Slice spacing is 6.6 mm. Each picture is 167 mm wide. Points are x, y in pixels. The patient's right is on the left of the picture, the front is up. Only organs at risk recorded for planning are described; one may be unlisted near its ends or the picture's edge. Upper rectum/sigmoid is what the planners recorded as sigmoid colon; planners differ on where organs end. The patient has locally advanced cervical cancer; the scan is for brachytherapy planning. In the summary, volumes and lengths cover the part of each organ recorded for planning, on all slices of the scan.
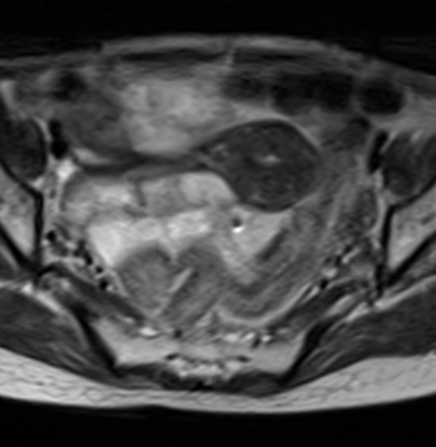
MRI of the female pelvis: 12 axial T2-weighted images, ordered from superior to inferior.
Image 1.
Points: upper rectum/sigmoid colon (205, 278). The upper rectum/sigmoid colon is seen across the midline.
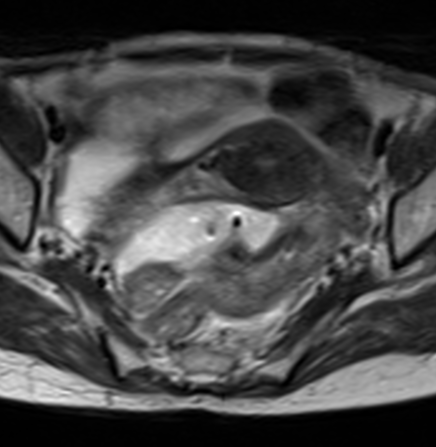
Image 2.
Points: bladder (137, 124), upper rectum/sigmoid colon (175, 301). The upper rectum/sigmoid colon lies across the midline.
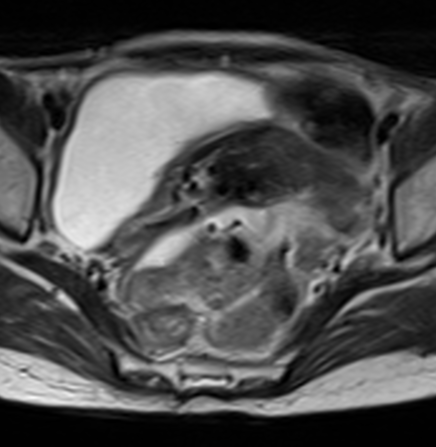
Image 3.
Points: bladder (129, 129), rectum (177, 303). The bladder measures 87 x 70 mm (width x depth).
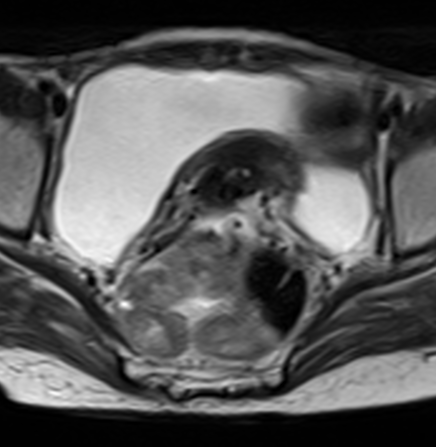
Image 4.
Points: bladder (134, 129), rectum (235, 301). The rectum measures 72 x 49 mm (width x depth).
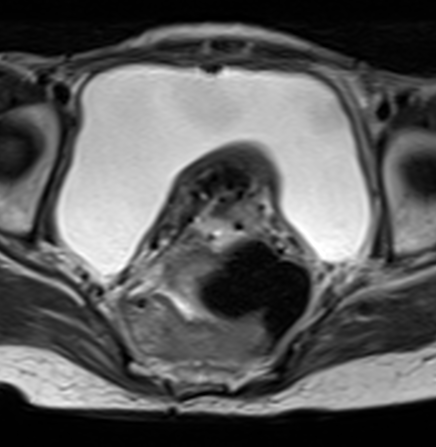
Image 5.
Points: bladder (140, 124), rectum (228, 301). The bladder measures 121 x 84 mm (width x depth). The rectum is 74 x 46 mm in width and depth here.
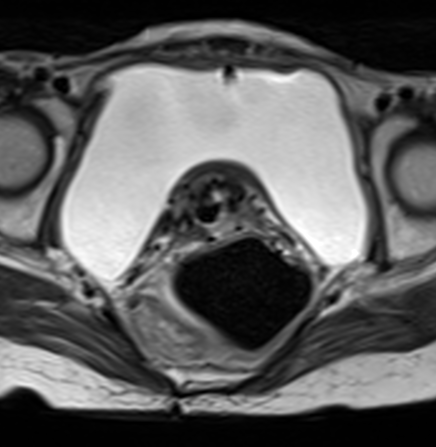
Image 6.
Points: bladder (288, 124), rectum (248, 298).
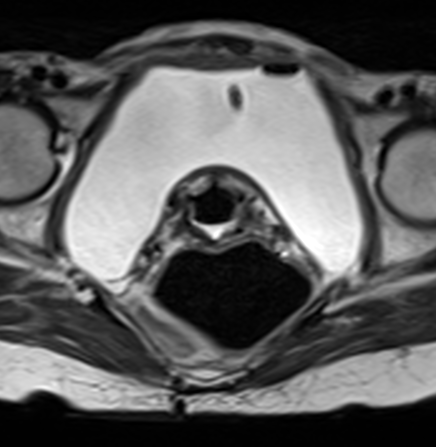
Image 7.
Points: bladder (281, 127), rectum (230, 303). The bladder measures 120 x 87 mm (width x depth). The rectum is 62 x 46 mm in width and depth here. A gap of 6 mm separates the bladder from the rectum on this image.
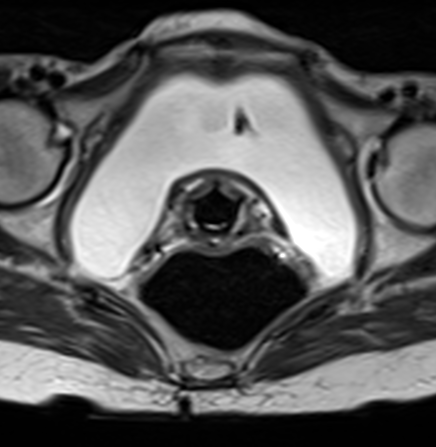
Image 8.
Points: bladder (208, 117), rectum (210, 301). A gap of 3 mm separates the bladder from the rectum on this image.
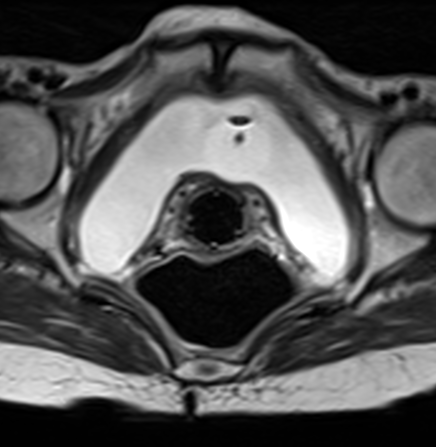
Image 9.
Points: bladder (245, 129), rectum (225, 306). The bladder measures 115 x 84 mm (width x depth). The rectum is 73 x 45 mm in width and depth here. The bladder and the rectum lie 1 mm apart at their closest.
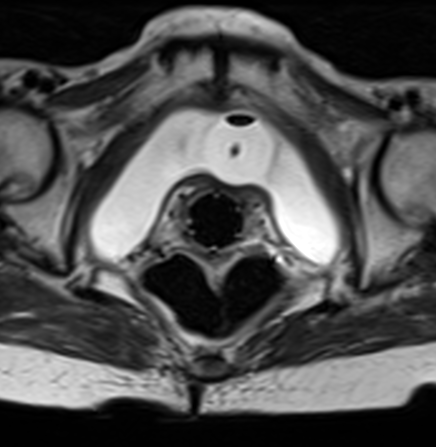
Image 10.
Points: bladder (230, 132), rectum (210, 298). The bladder measures 106 x 71 mm (width x depth). The rectum is 61 x 41 mm in width and depth here.
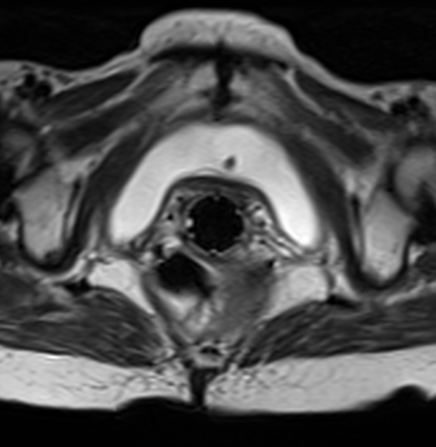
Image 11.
Points: bladder (293, 177), rectum (192, 293). The bladder measures 90 x 55 mm (width x depth).
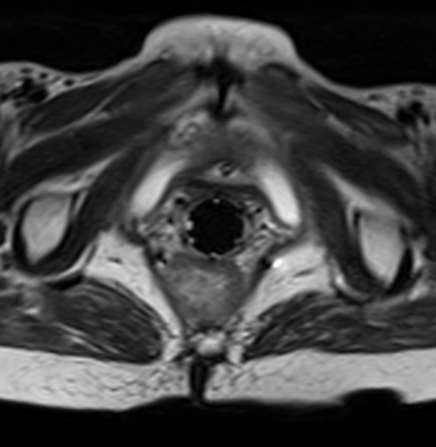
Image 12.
Points: bladder (223, 155).
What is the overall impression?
The bladder takes up about 334 mL and is 7.3 cm tall as recorded. The recorded part of the rectum is 5.9 cm tall, about 127 mL. Upper rectum/sigmoid colon, recorded part: about 28 mL over 1.3 cm in height. The rectum is deepest on image 6 (51 mm front to back).